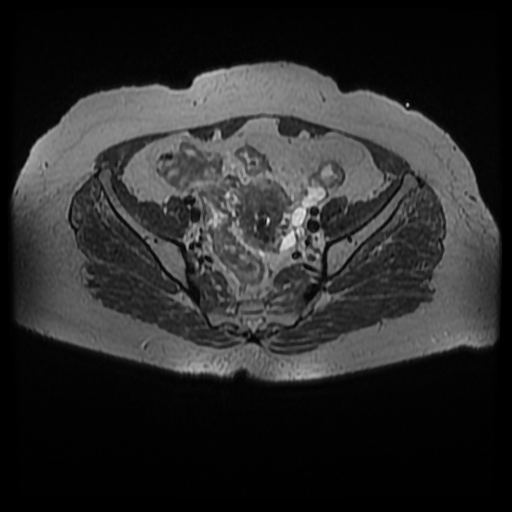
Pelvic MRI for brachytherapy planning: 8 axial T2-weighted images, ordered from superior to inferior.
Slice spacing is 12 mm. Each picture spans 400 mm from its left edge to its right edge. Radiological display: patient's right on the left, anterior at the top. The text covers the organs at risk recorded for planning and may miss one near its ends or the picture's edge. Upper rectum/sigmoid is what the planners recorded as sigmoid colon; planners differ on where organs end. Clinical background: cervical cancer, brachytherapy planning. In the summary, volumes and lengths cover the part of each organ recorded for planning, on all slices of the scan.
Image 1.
Level: about 5.5 cm cranial to the center of the femoral heads. Organs at risk on this image: the upper rectum/sigmoid.
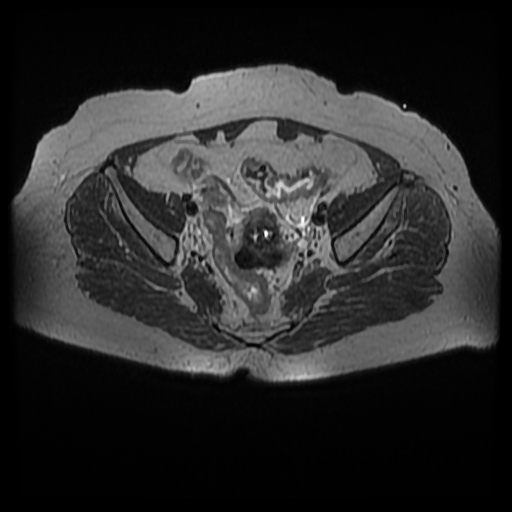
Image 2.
Level: about 4.5 cm cranial to the center of the femoral heads. Organs at risk on this slice: the upper rectum/sigmoid.
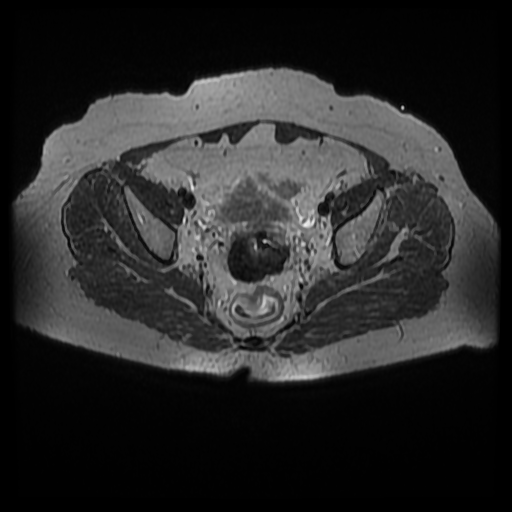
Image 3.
This image is taken about 3 cm cranial to the center of the femoral heads. Organs at risk on this slice: the urinary bladder and the rectum. The rectum is 44 x 34 mm in width and depth here.
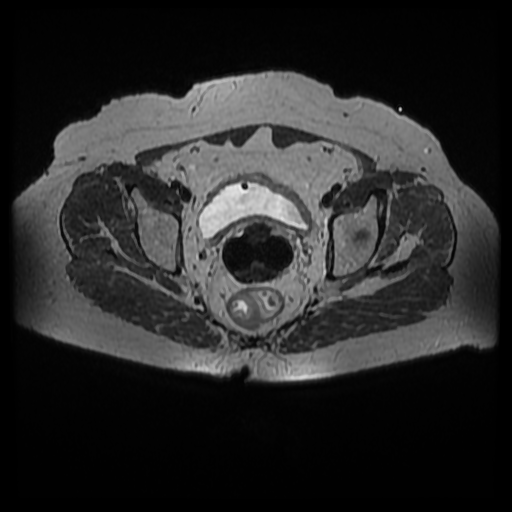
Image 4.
The slice passes about 2 cm above the center of the femoral heads. Organs at risk on this slice: the urinary bladder and the rectum. The rectum measures 45 x 34 mm (width x depth).
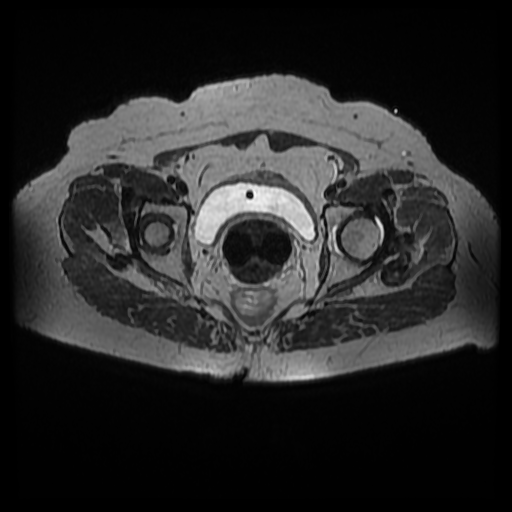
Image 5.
Level: about 1 cm above the center of the femoral heads. This slice includes the urinary bladder, the rectum and both femoral heads.
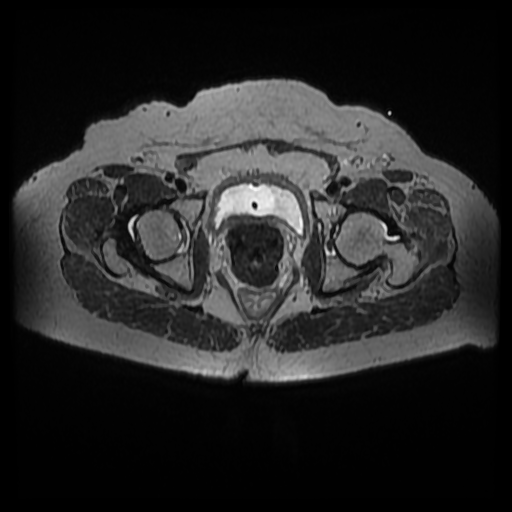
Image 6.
The slice passes near the center of the femoral heads. Organs at risk on this image: the urinary bladder, the rectum and the right femoral head. The urinary bladder measures 77 x 50 mm (width x depth).
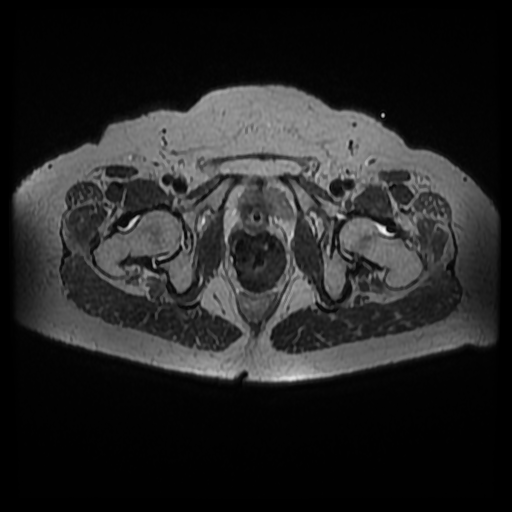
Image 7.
The slice passes about 1.5 cm caudal to the center of the femoral heads. This slice includes the urinary bladder and the rectum.
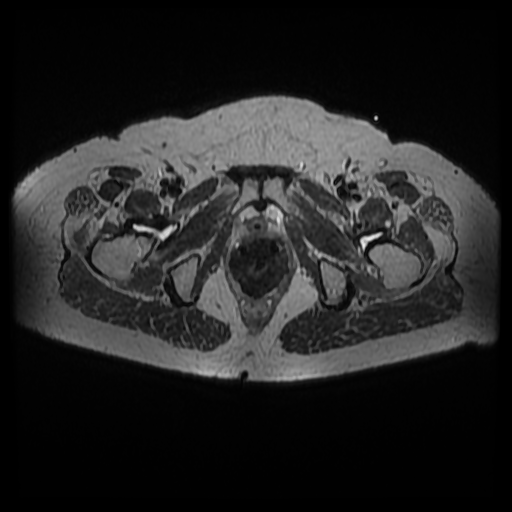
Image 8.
Level: about 3 cm below the center of the femoral heads. Organs at risk on this image: the rectum.
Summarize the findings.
- The urinary bladder takes up about 131 mL and is 5.2 cm tall as recorded.
- Rectum, recorded part: about 50 mL over 6.8 cm.
- Upper rectum/sigmoid, recorded part: about 30 mL over 1.9 cm in height.
- The rectum is deepest on image 3 (34 mm front to back).
- The femoral heads are widest near image 5.